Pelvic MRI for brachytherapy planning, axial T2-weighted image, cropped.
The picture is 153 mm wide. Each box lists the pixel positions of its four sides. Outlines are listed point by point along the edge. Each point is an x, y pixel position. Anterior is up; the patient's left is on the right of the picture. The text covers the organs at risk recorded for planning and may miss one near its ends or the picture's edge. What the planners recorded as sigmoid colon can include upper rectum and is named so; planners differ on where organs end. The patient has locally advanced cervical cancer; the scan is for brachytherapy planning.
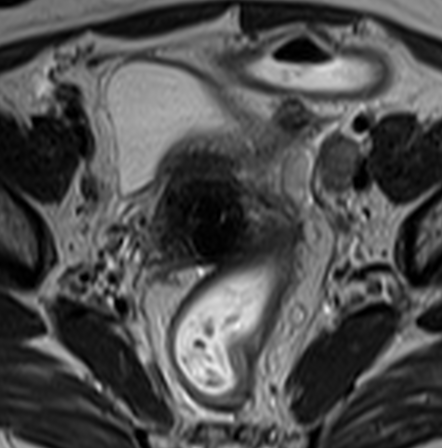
The upper rectum/sigmoid colon lies across the midline.
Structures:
- Bladder: box left=111, top=57, right=252, bottom=195
- Upper rectum/sigmoid colon: box left=164, top=224, right=302, bottom=403